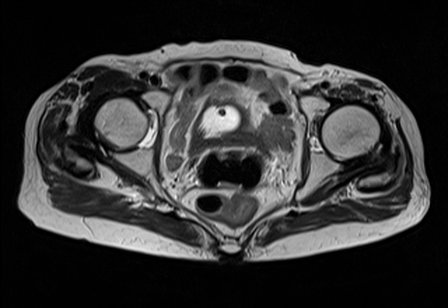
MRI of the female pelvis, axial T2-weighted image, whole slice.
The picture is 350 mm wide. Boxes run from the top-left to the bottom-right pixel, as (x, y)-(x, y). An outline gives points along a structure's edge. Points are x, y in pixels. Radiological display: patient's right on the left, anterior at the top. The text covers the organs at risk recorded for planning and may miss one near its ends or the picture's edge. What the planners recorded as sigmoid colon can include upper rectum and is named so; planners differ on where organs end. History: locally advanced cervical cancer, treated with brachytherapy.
This image is taken near the widest part of the femoral heads. Organs at risk on this slice: the urinary bladder, the rectum and both femoral heads. The urinary bladder measures 5.9 x 4.4 cm (width x depth). The rectum is 4.9 x 3.0 cm in width and depth here. On this section the femoral heads are 4.4 cm (right) and 4.9 cm (left) across.
The urinary bladder lies at outline (209, 98) (212, 98) (214, 102) (230, 102) (238, 105) (244, 111) (245, 126) (251, 133) (258, 136) (265, 143) (265, 150) (259, 151) (252, 146) (223, 139) (207, 142) (202, 144) (195, 153) (192, 153) (191, 144) (193, 140) (193, 128).
Rectum: outline (205, 191) (219, 192) (230, 199) (234, 195) (251, 196) (256, 200) (256, 207) (242, 223) (235, 227) (230, 227) (221, 221) (199, 214) (196, 212) (196, 195).
The right femoral head occupies outline (116, 97) (132, 100) (147, 118) (143, 137) (123, 149) (111, 147) (94, 129) (95, 112) (104, 102).
The left femoral head occupies outline (347, 104) (368, 111) (380, 122) (381, 133) (367, 151) (336, 154) (325, 146) (321, 126) (324, 119).